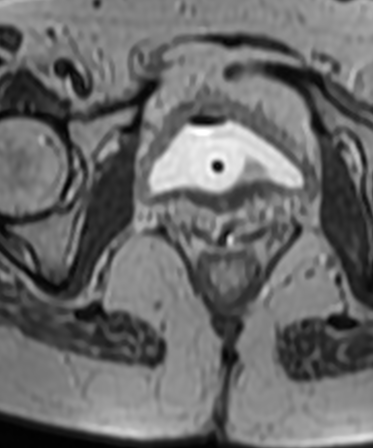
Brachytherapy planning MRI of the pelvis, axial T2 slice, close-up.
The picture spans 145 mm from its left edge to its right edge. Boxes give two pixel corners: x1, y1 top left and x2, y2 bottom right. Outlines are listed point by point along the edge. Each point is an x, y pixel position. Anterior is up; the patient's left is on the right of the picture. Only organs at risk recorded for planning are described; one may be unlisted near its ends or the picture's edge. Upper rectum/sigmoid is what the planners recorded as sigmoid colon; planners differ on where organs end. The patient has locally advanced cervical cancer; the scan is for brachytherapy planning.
This slice includes the urinary bladder and the rectum. The rectum is 2.2 x 1.8 cm in width and depth here. The urinary bladder and the rectum lie 18 mm apart at their closest.
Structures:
- Urinary bladder: box x1=140 y1=86 x2=312 y2=209
- Rectum: box x1=204 y1=253 x2=260 y2=299